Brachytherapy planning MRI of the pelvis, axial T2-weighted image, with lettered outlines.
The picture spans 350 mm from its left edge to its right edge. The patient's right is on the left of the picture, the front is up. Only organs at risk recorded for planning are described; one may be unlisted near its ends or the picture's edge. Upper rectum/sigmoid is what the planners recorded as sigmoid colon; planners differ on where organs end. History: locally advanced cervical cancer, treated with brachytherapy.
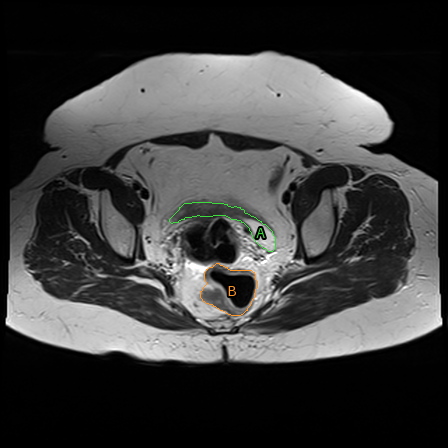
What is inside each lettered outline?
A: urinary bladder
B: rectum
Level: about 3.5 cm cranial to the center of the femoral heads. The rectum measures 45 x 42 mm (width x depth).